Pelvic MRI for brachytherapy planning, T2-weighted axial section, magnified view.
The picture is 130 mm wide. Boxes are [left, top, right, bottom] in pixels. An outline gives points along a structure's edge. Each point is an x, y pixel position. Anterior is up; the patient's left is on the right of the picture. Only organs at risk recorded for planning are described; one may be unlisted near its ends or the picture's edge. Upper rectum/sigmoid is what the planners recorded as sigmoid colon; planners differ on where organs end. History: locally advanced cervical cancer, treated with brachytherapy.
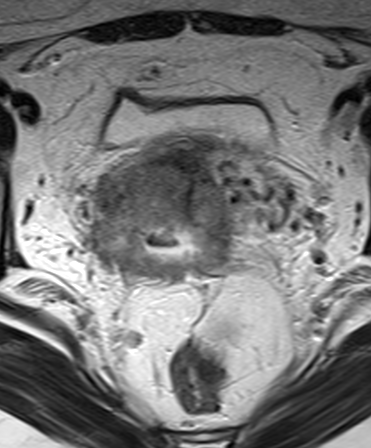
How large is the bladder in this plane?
The bladder measures 6.1 x 2.2 cm (width x depth).
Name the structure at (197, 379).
Rectum.
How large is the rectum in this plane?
The rectum measures 2.1 x 2.8 cm (width x depth).
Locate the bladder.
Outline 122,90 134,92 147,100 163,102 252,99 270,117 276,140 267,150 251,150 217,134 177,133 136,138 113,147 106,143 104,131 109,111.
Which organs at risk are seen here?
Organs at risk on this slice: the bladder and the rectum.